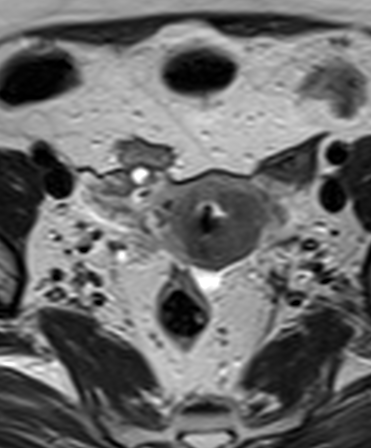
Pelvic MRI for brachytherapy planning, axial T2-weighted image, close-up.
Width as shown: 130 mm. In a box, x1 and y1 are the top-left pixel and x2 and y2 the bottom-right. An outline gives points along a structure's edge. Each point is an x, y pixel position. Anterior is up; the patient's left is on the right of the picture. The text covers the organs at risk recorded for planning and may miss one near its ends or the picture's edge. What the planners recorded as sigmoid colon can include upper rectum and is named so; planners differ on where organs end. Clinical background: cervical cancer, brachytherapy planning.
This slice includes the upper rectum/sigmoid.
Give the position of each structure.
The upper rectum/sigmoid lies at outline 176,270 189,273 207,301 204,326 189,351 173,348 157,329 157,292.